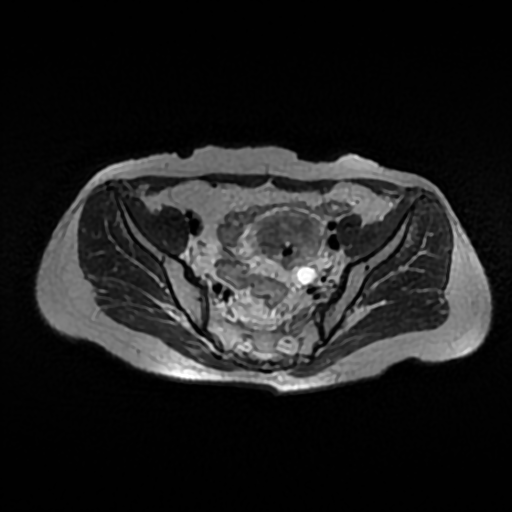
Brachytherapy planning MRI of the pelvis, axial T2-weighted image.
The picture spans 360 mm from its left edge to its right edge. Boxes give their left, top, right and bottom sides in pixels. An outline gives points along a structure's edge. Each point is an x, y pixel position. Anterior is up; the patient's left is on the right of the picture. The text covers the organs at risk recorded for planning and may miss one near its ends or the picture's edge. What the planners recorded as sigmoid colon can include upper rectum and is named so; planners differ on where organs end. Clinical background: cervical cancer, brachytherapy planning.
This image is taken about 6 cm cranial to the center of the femoral heads. This slice includes the upper rectum/sigmoid colon. The upper rectum/sigmoid colon lies across the midline.
The upper rectum/sigmoid colon is seen at outline (219, 258) (249, 263) (249, 268) (244, 272) (247, 276) (257, 274) (280, 282) (287, 290) (286, 295) (276, 306) (266, 305) (264, 297) (253, 294) (249, 287) (238, 287) (220, 278) (214, 269) (214, 264).